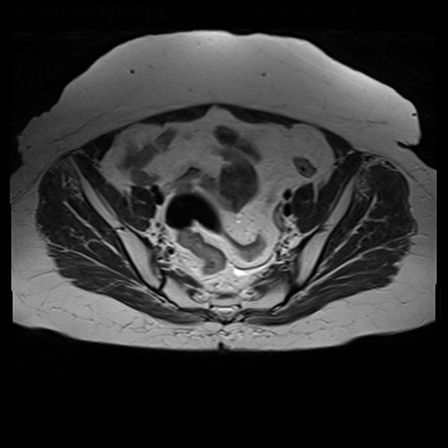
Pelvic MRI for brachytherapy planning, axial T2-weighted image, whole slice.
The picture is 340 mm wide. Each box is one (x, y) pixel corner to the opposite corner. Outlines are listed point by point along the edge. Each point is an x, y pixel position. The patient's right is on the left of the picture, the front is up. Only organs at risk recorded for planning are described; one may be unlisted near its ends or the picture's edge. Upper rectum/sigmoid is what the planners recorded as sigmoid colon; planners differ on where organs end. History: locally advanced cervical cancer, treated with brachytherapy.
The slice passes about 6 cm cranial to the center of the femoral heads. The upper rectum/sigmoid colon lies to the patient's right of the midline.
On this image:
- Upper rectum/sigmoid colon: outline 182,226 195,231 203,242 219,249 224,255 224,265 217,272 212,275 205,273 202,270 203,265 199,258 178,242 178,231